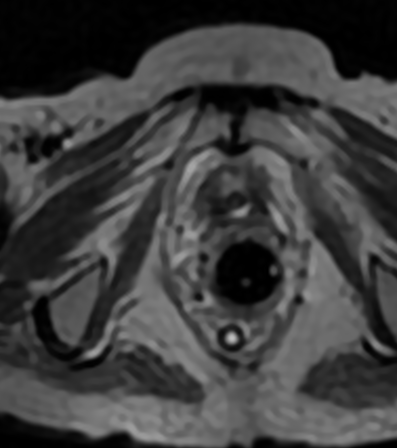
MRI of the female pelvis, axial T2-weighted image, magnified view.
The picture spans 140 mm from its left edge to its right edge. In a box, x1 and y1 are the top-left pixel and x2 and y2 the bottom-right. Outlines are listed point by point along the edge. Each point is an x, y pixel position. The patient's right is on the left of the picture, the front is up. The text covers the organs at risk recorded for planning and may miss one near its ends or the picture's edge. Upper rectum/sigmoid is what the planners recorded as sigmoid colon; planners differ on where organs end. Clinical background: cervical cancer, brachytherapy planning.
Organs at risk on this image: the rectum. The rectum measures 3.1 x 1.9 cm (width x depth).
Rectum: outline 200,307 236,318 257,318 265,311 274,311 280,322 265,343 250,353 236,358 225,353 196,322 194,313.